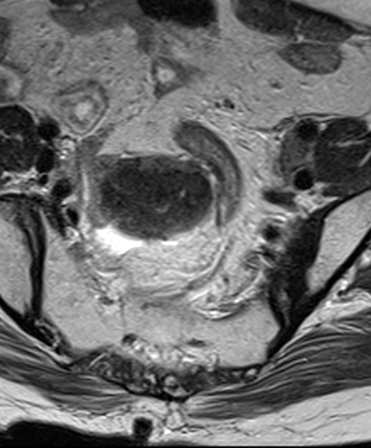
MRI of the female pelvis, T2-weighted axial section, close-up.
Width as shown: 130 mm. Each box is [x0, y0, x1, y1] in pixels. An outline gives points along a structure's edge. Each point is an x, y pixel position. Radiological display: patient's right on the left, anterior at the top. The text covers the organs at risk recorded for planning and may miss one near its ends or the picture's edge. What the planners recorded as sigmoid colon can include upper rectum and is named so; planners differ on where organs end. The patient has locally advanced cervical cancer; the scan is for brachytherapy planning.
Organs at risk on this slice: the upper rectum/sigmoid.
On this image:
- Upper rectum/sigmoid: outline 182,122 199,122 209,127 229,150 238,168 240,191 234,211 225,224 218,218 218,174 175,141 175,129